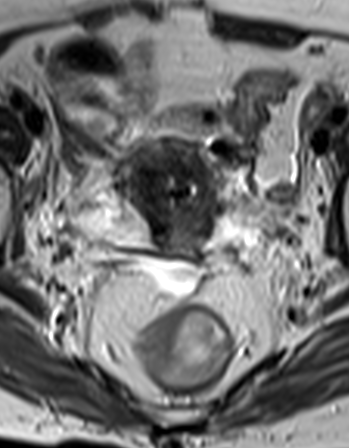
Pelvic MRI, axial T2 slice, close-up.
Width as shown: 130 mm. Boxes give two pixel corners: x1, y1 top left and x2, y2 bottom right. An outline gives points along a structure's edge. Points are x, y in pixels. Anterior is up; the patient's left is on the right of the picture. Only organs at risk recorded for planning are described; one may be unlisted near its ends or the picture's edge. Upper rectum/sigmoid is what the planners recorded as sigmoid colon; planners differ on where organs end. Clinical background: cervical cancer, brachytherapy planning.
The urinary bladder is 2.7 x 1.3 cm in width and depth on this image. The rectum is 3.9 x 3.4 cm in width and depth here.
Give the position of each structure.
The urinary bladder lies at outline 184,104 215,104 221,110 221,125 212,135 187,135 159,128 153,122 169,107.
The rectum occupies outline 184,305 209,308 231,327 234,336 234,355 228,371 209,389 200,392 175,392 162,386 131,355 131,336 144,324.